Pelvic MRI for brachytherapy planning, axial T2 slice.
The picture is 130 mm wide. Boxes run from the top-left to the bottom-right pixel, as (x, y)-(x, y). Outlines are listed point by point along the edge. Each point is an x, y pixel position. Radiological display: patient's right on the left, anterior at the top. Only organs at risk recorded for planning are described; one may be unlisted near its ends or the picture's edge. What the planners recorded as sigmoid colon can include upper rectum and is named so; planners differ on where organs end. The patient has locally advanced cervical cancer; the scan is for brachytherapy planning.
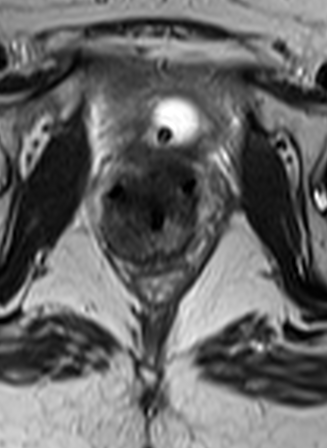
The rectum measures 2.6 x 1.5 cm (width x depth). A gap of 45 mm separates the bladder from the rectum on this image.
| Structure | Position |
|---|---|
| bladder | box (107, 63)-(238, 153) |
| rectum | box (126, 265)-(191, 301) |